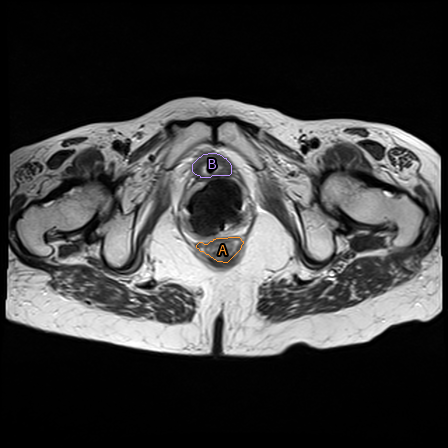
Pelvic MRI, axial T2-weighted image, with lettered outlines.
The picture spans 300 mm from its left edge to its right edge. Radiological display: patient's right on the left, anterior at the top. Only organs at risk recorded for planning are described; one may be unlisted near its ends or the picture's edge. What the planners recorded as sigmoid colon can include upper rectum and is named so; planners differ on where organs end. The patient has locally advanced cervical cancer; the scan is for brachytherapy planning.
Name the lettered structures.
A: rectum
B: bladder
Level: about 1.5 cm below the center of the femoral heads. The bladder is 2.7 x 1.7 cm in width and depth on this image. The rectum is 3.2 x 1.8 cm in width and depth here.